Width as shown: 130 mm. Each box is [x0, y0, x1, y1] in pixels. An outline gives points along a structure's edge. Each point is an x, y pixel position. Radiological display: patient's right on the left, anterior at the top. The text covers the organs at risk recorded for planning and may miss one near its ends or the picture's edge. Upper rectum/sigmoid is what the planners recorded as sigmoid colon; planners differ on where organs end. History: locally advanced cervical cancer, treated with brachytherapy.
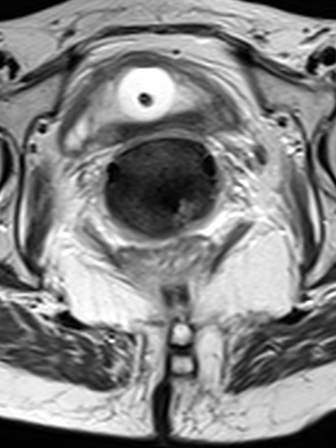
Pelvic MRI, axial T2 slice, magnified view.
Organs at risk on this image: the urinary bladder and the rectum. The urinary bladder measures 70 x 41 mm (width x depth). The rectum measures 38 x 28 mm (width x depth).
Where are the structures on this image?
The urinary bladder is seen at outline 132,52 151,52 202,78 236,120 214,129 144,127 69,156 57,137 74,98 107,64.
The rectum lies at outline 195,236 209,239 214,253 195,292 178,307 163,302 117,258 122,248 154,251.